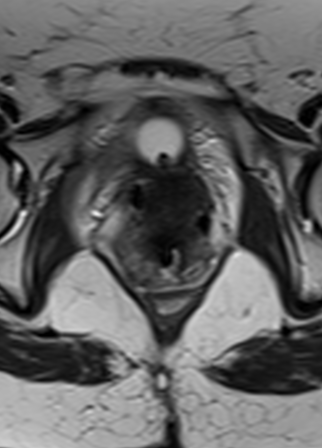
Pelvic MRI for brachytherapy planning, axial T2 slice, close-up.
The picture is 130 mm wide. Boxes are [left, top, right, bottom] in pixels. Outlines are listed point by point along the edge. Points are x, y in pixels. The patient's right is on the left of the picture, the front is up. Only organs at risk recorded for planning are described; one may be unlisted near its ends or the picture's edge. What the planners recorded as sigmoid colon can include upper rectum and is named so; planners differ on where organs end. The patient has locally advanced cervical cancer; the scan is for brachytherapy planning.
The bladder is 45 x 42 mm in width and depth on this image. The rectum measures 20 x 11 mm (width x depth). A gap of 47 mm separates the bladder from the rectum on this image.
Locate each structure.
The bladder is seen at outline 154,98 175,101 182,109 188,119 190,154 180,164 161,167 122,161 88,201 82,196 82,185 93,159.
The rectum lies at box [150, 290, 199, 315].